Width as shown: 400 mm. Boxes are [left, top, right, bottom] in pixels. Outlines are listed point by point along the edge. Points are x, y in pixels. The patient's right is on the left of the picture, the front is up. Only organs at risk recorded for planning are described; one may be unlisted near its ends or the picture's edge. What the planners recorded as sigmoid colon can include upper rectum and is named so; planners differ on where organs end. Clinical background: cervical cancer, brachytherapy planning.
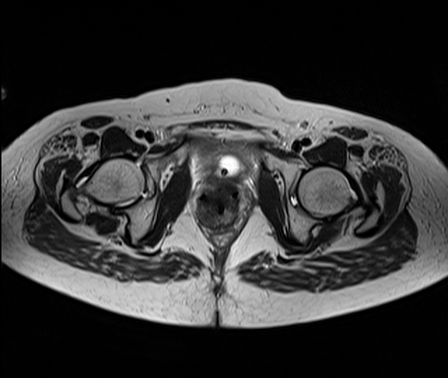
Pelvic MRI for brachytherapy planning, T2-weighted axial section, full field of view.
This image is taken about 1 cm caudal to the center of the femoral heads. The bladder and the rectum lie 45 mm apart at their closest.
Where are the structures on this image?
The bladder lies at box [199, 140, 257, 180].
Rectum: box [207, 230, 236, 245].
The left femoral head occupies box [300, 168, 352, 213].